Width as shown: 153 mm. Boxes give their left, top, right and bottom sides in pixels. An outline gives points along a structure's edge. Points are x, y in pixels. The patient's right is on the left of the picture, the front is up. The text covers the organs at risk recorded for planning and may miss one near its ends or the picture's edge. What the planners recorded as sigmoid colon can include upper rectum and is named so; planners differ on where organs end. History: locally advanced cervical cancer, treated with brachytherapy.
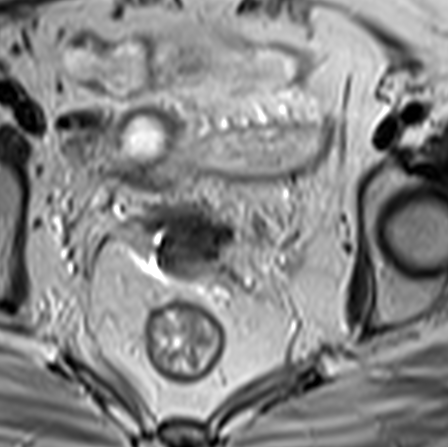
Brachytherapy planning MRI of the pelvis, T2-weighted axial section, cropped.
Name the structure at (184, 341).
Rectum.
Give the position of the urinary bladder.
Box left=58, top=106, right=181, bottom=174.
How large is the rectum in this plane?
The rectum measures 26 x 28 mm (width x depth).
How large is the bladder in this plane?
The urinary bladder measures 42 x 24 mm (width x depth).
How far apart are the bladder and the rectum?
The urinary bladder and the rectum lie 47 mm apart at their closest.